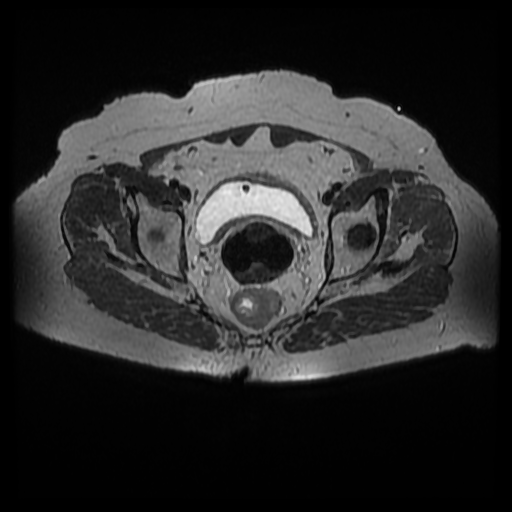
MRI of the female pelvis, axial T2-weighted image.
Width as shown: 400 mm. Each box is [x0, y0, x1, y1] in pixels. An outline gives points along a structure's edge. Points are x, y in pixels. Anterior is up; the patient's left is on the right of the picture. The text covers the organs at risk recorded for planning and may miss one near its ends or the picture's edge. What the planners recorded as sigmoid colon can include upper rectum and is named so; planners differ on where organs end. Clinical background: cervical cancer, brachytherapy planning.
This image is taken about 1.5 cm cranial to the center of the femoral heads. The bladder is 9.7 x 5.8 cm in width and depth on this image.
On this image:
- Bladder: box [194, 171, 317, 244]
- Rectum: box [231, 287, 280, 328]